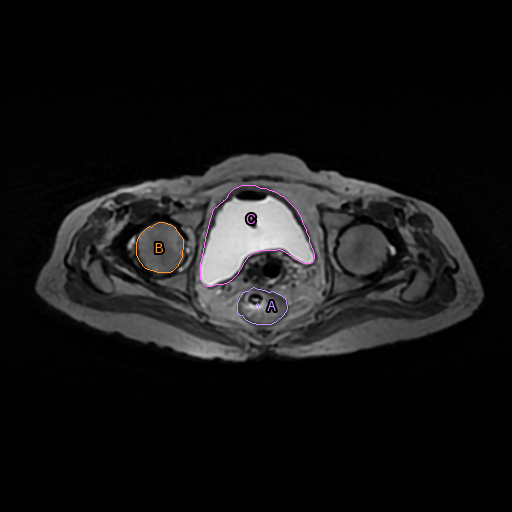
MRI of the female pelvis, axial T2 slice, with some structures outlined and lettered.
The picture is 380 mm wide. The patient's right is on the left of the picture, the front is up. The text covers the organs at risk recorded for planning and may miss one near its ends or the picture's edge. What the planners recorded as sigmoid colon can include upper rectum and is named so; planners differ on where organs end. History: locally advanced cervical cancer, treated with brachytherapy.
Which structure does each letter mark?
A: rectum
B: right femoral head
C: urinary bladder
This image is taken near the widest part of the femoral heads. On this section the femoral heads are 3.9 cm (right) and 4.2 cm (left) across.